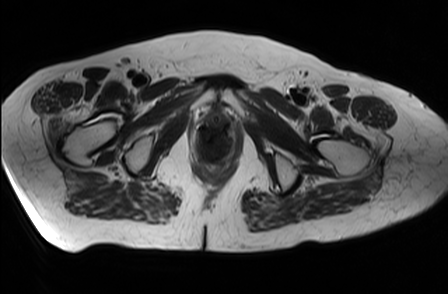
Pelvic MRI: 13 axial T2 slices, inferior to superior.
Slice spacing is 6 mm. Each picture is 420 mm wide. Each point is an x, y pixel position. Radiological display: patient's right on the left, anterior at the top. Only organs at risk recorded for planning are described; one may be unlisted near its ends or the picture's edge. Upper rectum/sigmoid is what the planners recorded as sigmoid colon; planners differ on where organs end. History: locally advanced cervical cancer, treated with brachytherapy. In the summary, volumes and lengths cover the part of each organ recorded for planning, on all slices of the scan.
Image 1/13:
This image is taken about 2.5 cm caudal to the center of the femoral heads. Points: rectum (207, 168). The rectum measures 2.2 x 1.1 cm (width x depth).
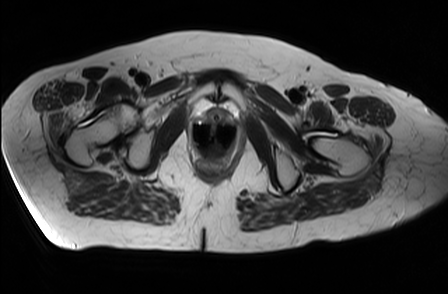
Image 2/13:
The slice passes about 2 cm caudal to the center of the femoral heads. Points: rectum (203, 165).
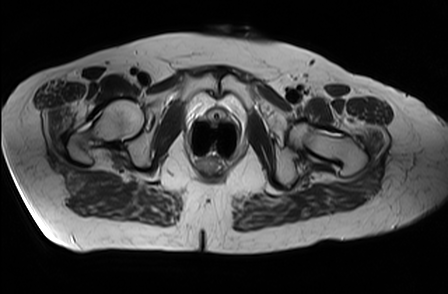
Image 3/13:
Level: about 1.5 cm below the center of the femoral heads. Points: rectum (210, 165).
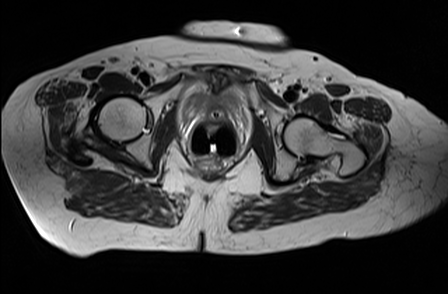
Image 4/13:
The slice passes about 1 cm below the center of the femoral heads. Points: rectum (207, 167), right femoral head (121, 118). The rectum measures 2.6 x 1.3 cm (width x depth).
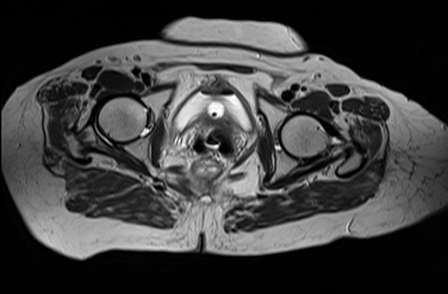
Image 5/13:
Level: near the widest part of the femoral heads. Points: bladder (219, 100), rectum (207, 170), right femoral head (123, 118), left femoral head (303, 136).
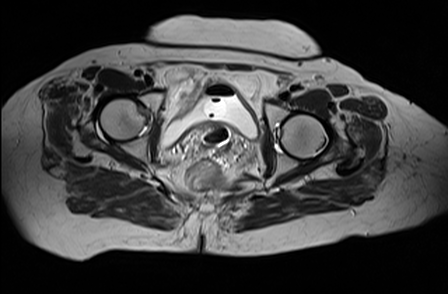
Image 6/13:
This image is taken near the widest part of the femoral heads. Points: bladder (223, 102), rectum (206, 175), right femoral head (121, 119), left femoral head (303, 136). The bladder is 9.3 x 6.4 cm in width and depth on this image.
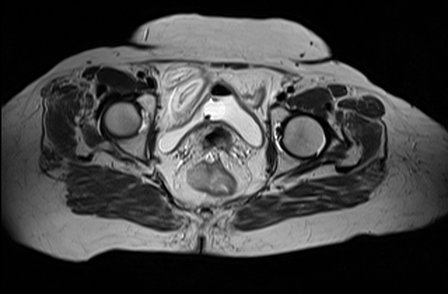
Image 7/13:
Level: about 1 cm cranial to the center of the femoral heads. Points: bladder (221, 104), rectum (205, 177), right femoral head (122, 119), left femoral head (303, 137).
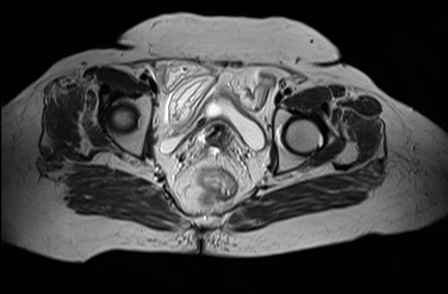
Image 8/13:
This image is taken about 1.5 cm cranial to the center of the femoral heads. Points: bladder (220, 104), rectum (219, 185), right femoral head (121, 118), left femoral head (301, 136).
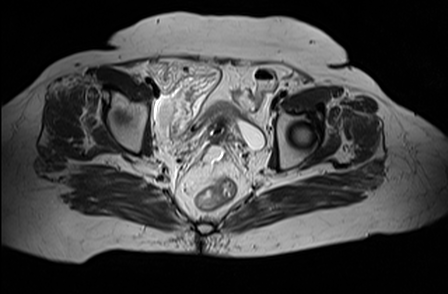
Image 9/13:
The slice passes about 2 cm above the center of the femoral heads. Points: bladder (255, 137), rectum (223, 189), left femoral head (301, 135).
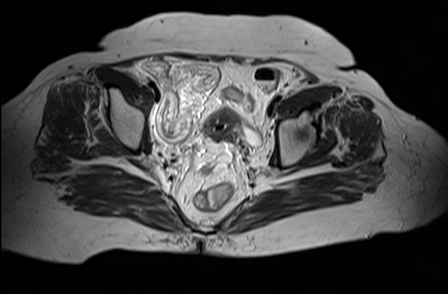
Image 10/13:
The slice passes about 3 cm above the center of the femoral heads. Points: bladder (252, 136), rectum (210, 199).
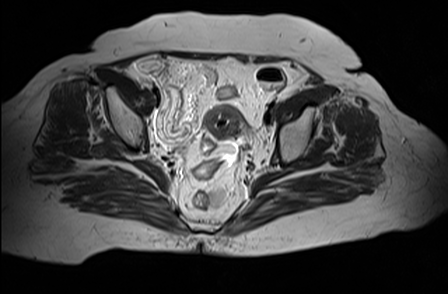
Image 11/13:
The slice passes about 3.5 cm cranial to the center of the femoral heads. Points: upper rectum/sigmoid colon (part 1) (205, 171), upper rectum/sigmoid colon (part 2) (200, 200). The upper rectum/sigmoid colon appears as two separate parts on this slice.
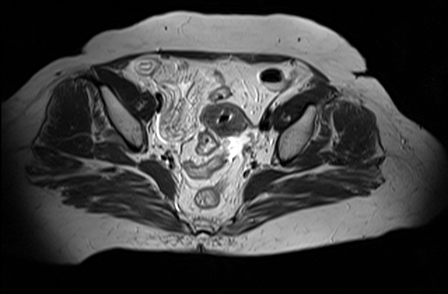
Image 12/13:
Level: about 4 cm above the center of the femoral heads. Points: upper rectum/sigmoid colon (part 1) (200, 172), upper rectum/sigmoid colon (part 2) (206, 196). The upper rectum/sigmoid colon appears as two separate parts on this slice.
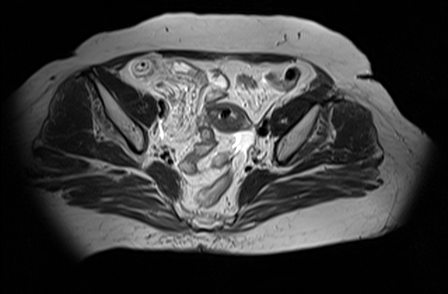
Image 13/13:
Level: about 4.5 cm cranial to the center of the femoral heads. Points: upper rectum/sigmoid colon (212, 196). The upper rectum/sigmoid colon lies across the midline.
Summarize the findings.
- The bladder takes up about 63 mL and is 3.6 cm tall as recorded.
- The recorded part of the rectum is 5.7 cm tall, about 35 mL.
- Upper rectum/sigmoid colon, recorded part: about 21 mL over 2.1 cm in height.
- The rectum is deepest on image 8 (35 mm front to back).
- The femoral heads are widest near image 5.